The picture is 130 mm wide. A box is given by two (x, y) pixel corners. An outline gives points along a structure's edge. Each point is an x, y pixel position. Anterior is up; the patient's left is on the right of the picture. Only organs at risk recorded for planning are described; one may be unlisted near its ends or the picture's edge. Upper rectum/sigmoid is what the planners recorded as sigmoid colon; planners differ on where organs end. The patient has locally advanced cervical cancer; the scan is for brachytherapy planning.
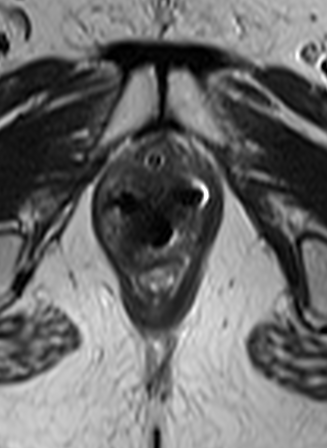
Brachytherapy planning MRI of the pelvis, axial T2-weighted image, close-up.
Organs at risk on this image: the rectum. The rectum is 25 x 22 mm in width and depth here.
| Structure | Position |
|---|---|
| rectum | box (129, 255)-(191, 311) |